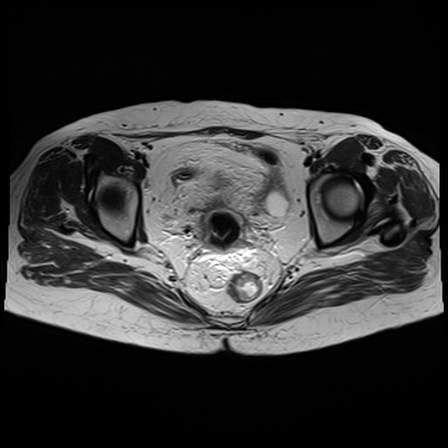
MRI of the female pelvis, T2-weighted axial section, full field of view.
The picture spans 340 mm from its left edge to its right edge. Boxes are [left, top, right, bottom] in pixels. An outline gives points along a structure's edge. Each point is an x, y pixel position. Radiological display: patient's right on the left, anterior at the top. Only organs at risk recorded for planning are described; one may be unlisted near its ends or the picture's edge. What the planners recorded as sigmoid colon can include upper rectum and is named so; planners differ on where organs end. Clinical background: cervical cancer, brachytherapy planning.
The slice passes about 1.5 cm above the center of the femoral heads. A gap of 45 mm separates the bladder from the rectum on this image. This slice cuts the bladder in two places.
[{"name": "bladder (part 1)", "at": "outline 191,161 196,163 198,165 195,174 188,179 182,181 177,188 174,189 170,188 168,185 170,174 175,168"}, {"name": "bladder (part 2)", "at": "outline 228,142 258,143 268,147 275,153 282,164 283,168 283,178 282,179 290,196 290,209 284,216 275,217 259,210 255,206 254,199 262,186 263,167 259,161 249,157 234,154 226,150 224,146"}, {"name": "rectum", "at": "outline 242,272 251,272 261,277 261,291 249,301 237,301 227,293 231,277"}, {"name": "left femoral head", "at": "outline 339,182 350,185 357,193 353,209 345,214 336,214 326,206 329,191"}]